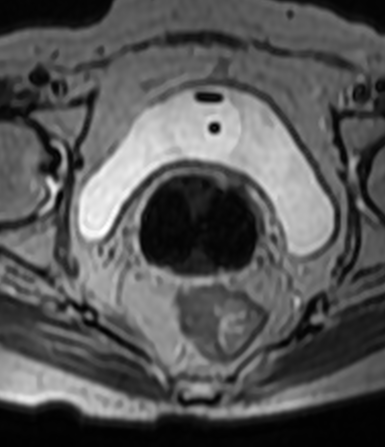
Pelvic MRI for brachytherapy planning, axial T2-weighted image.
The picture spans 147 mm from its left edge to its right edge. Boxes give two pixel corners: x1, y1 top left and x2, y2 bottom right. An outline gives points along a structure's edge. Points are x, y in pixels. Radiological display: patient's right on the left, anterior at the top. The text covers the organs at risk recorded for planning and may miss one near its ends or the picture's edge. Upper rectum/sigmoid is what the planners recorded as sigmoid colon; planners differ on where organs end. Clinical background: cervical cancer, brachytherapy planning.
Organs at risk on this slice: the urinary bladder and the rectum. The urinary bladder is 100 x 69 mm in width and depth on this image. The rectum measures 34 x 30 mm (width x depth).
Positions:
- Urinary bladder: outline 205,78 235,80 268,96 315,160 337,205 337,229 315,254 286,251 264,196 227,164 164,168 107,239 82,237 78,198 88,178 145,109 172,88
- Rectum: box x1=180 y1=284 x2=266 y2=360